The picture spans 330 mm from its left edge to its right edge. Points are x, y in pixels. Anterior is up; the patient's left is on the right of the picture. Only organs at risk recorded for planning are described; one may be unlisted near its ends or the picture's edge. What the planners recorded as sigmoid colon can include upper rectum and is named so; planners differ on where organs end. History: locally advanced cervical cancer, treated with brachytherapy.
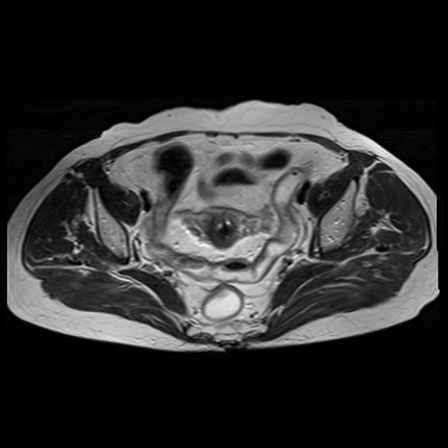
Brachytherapy planning MRI of the pelvis, T2-weighted axial section.
Level: about 3.5 cm above the center of the femoral heads. The rectum measures 31 x 27 mm (width x depth).
Rectum: (224, 303).